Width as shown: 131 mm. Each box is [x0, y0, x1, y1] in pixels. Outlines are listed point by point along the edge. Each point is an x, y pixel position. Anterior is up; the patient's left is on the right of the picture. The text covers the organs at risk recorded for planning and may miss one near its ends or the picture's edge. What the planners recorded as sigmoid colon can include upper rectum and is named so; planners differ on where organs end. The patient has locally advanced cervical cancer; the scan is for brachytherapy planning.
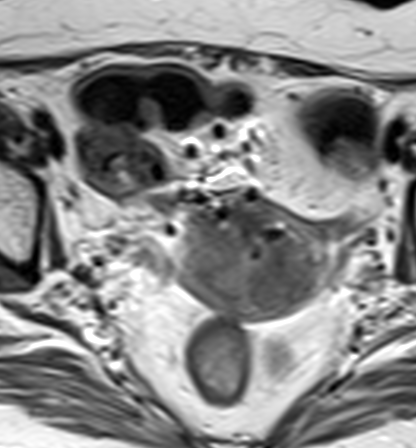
Pelvic MRI, T2-weighted axial section, cropped.
The rectum is 21 x 29 mm in width and depth here.
Structures:
- Rectum: outline 216,318 229,318 245,333 251,349 251,378 245,394 226,406 210,406 188,371 191,337